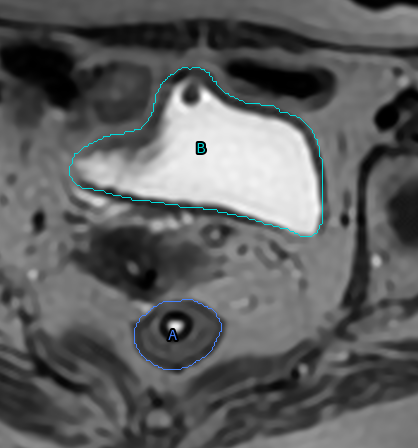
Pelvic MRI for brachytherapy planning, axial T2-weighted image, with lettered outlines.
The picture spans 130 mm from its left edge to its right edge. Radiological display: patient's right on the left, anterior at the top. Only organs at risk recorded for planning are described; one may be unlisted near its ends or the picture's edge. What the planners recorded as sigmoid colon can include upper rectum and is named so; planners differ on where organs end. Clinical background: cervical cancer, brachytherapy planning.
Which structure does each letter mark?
A: rectum
B: urinary bladder
A gap of 28 mm separates the urinary bladder from the rectum on this image.